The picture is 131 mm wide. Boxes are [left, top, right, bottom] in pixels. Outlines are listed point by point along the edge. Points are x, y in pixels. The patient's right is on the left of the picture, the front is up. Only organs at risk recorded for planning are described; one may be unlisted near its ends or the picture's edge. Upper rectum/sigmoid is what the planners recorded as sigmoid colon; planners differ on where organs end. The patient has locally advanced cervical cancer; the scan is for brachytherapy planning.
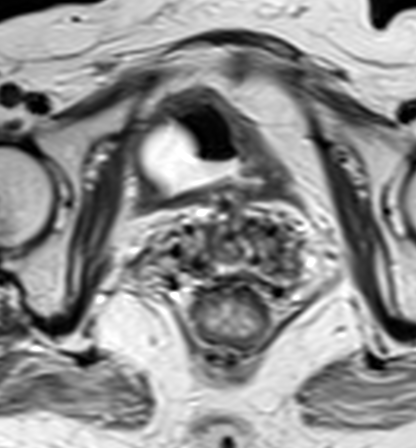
Pelvic MRI for brachytherapy planning, T2-weighted axial section, cropped.
A gap of 28 mm separates the bladder from the rectum on this image.
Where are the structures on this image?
Bladder: box [130, 89, 290, 217].
Rectum: box [190, 291, 265, 347].